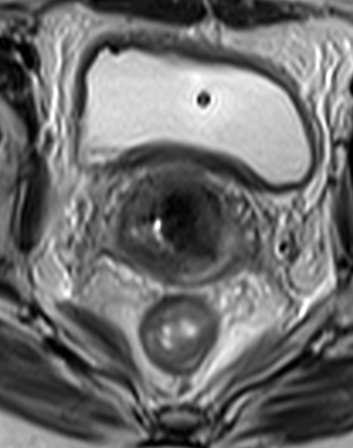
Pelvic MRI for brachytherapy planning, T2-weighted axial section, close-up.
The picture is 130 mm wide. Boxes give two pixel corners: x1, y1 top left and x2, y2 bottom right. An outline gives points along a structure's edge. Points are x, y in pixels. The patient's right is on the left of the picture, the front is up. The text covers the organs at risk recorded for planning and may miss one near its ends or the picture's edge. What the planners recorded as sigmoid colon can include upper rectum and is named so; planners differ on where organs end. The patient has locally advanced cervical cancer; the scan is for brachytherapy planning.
The urinary bladder is 8.8 x 5.6 cm in width and depth on this image. A gap of 47 mm separates the urinary bladder from the rectum on this image.
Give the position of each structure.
Urinary bladder: box x1=75 y1=37 x2=312 y2=189.
The rectum lies at box x1=143 y1=296 x2=217 y2=376.